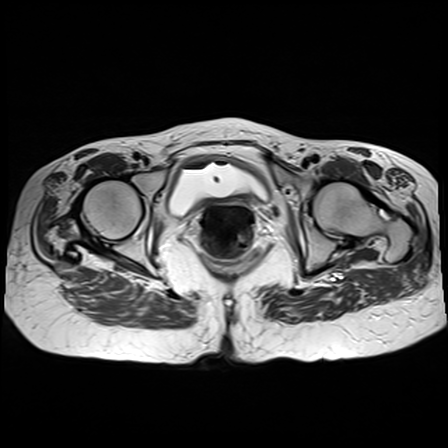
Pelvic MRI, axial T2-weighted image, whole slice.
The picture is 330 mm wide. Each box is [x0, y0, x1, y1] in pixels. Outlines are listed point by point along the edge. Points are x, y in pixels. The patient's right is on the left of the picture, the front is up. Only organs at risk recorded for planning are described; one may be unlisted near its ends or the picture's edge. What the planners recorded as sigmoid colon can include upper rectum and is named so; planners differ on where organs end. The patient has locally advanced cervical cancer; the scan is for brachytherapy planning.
Level: near the widest part of the femoral heads. Organs at risk on this slice: the urinary bladder, the rectum and the right femoral head. The urinary bladder measures 7.7 x 4.7 cm (width x depth). A gap of 32 mm separates the urinary bladder from the rectum on this image.
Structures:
- Urinary bladder: box [167, 154, 271, 217]
- Rectum: outline 255,245 259,245 262,248 261,259 252,268 231,279 223,279 220,276 216,276 200,259 203,255 206,255 213,261 231,262 245,256
- Right femoral head: box [84, 179, 139, 238]